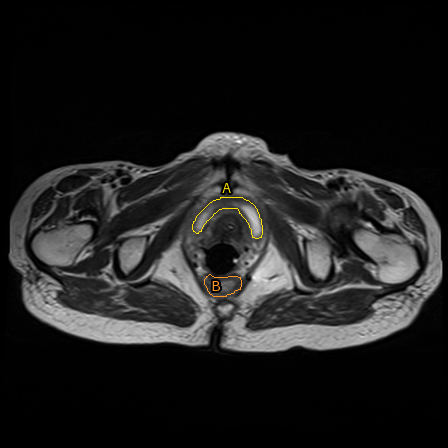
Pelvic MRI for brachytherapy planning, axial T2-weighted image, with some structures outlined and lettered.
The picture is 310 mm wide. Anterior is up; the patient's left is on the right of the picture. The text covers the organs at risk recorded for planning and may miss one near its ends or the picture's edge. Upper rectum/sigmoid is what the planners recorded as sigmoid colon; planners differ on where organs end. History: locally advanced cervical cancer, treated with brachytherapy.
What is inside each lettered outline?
A: bladder
B: rectum
Level: about 2.5 cm caudal to the center of the femoral heads. The rectum measures 2.6 x 1.6 cm (width x depth).